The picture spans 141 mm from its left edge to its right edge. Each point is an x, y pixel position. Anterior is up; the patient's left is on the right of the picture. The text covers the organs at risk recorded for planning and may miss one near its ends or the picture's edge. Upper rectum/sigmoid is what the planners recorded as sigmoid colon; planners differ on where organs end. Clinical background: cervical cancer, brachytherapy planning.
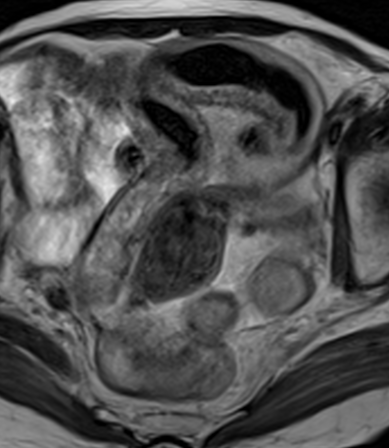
Brachytherapy planning MRI of the pelvis, T2-weighted axial section, close-up.
The bladder measures 10 x 12 mm (width x depth). The upper rectum/sigmoid appears as two separate parts on this slice.
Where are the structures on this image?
The bladder lies at (127, 156).
The upper rectum/sigmoid (part 1) is seen at (179, 355).
The upper rectum/sigmoid (part 2) is seen at (278, 285).